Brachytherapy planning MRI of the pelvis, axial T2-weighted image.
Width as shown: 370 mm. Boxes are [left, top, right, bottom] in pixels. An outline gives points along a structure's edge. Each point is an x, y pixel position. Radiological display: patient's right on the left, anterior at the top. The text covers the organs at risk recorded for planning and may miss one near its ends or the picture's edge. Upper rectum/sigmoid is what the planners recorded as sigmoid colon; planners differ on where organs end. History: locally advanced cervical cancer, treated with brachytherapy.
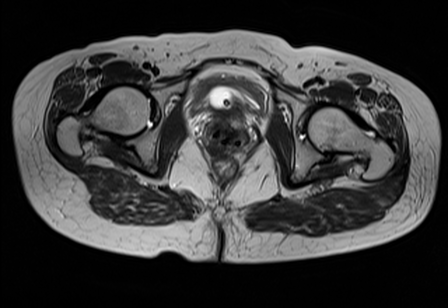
This image is taken about 1 cm below the center of the femoral heads. Organs at risk on this slice: the bladder and the rectum. The bladder is 6.1 x 3.6 cm in width and depth on this image. The rectum measures 2.0 x 2.0 cm (width x depth). The bladder and the rectum lie 39 mm apart at their closest.
Bladder: box [189, 73, 262, 115].
The rectum lies at box [214, 157, 237, 180].